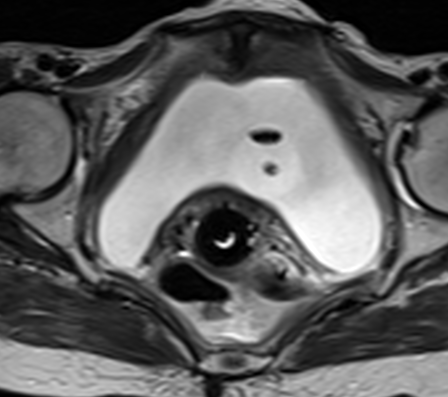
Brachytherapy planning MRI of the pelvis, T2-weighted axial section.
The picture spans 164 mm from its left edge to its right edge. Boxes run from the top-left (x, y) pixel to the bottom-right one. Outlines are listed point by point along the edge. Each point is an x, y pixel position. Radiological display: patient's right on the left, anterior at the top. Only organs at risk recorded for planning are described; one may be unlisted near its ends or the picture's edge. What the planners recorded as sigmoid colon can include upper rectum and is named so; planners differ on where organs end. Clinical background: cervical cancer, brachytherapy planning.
Organs at risk on this image: the bladder and the rectum. The bladder is 10.7 x 7.7 cm in width and depth on this image. The rectum is 6.0 x 3.2 cm in width and depth here. The bladder and the rectum lie 4 mm apart at their closest.
On this image:
- Bladder: box (95, 66) to (385, 274)
- Rectum: box (161, 259) to (324, 345)